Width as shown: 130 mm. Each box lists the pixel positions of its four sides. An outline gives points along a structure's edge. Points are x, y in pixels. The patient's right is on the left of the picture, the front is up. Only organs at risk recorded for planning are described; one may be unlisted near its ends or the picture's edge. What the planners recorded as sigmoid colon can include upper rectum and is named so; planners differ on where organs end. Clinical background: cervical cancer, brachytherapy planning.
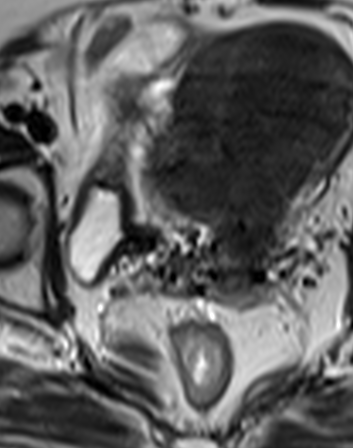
Brachytherapy planning MRI of the pelvis, T2-weighted axial section, close-up.
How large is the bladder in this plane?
The urinary bladder measures 3.4 x 5.8 cm (width x depth).
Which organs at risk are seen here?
This slice includes the urinary bladder and the rectum.
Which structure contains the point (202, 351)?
Rectum.
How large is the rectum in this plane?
The rectum is 2.2 x 3.0 cm in width and depth here.
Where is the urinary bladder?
Box left=68, top=129, right=159, bottom=285.